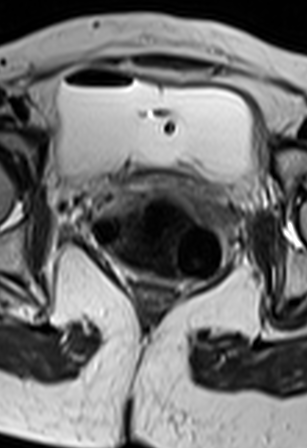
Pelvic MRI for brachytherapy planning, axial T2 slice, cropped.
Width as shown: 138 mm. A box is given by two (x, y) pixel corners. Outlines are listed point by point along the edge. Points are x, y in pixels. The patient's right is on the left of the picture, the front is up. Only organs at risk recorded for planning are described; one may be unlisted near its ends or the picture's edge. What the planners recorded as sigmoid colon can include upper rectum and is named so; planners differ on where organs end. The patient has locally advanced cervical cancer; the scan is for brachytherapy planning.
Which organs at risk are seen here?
This slice includes the urinary bladder and the rectum.
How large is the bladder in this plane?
The urinary bladder measures 96 x 54 mm (width x depth).
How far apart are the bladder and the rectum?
A gap of 50 mm separates the urinary bladder from the rectum on this image.
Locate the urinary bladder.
Outline (79, 65) (109, 65) (170, 84) (245, 90) (265, 120) (262, 173) (251, 181) (206, 181) (162, 168) (118, 170) (93, 179) (62, 176) (54, 156) (56, 84) (62, 73).
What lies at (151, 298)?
Rectum.